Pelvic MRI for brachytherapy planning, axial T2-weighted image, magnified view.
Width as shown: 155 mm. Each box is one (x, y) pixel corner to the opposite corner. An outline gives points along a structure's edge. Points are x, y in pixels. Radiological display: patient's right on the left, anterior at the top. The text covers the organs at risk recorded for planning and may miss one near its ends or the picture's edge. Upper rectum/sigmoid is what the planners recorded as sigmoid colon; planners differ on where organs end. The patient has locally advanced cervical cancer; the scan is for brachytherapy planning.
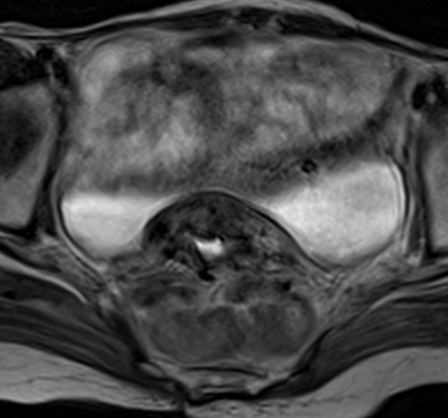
Organs at risk on this image: the bladder and the upper rectum/sigmoid colon. The bladder is 119 x 41 mm in width and depth on this image. The upper rectum/sigmoid colon lies across the midline. The upper rectum/sigmoid colon lies 9 mm from the bladder.
The bladder lies at outline 363,150 386,150 398,162 403,228 384,254 353,266 330,266 249,199 216,188 188,190 180,202 166,204 152,216 140,244 119,254 88,249 62,221 62,195 69,188 221,176 270,190 308,164.
The upper rectum/sigmoid colon occupies outline 152,270 176,273 188,285 202,285 214,292 233,292 240,285 287,285 315,306 315,322 296,346 266,358 230,363 173,358 159,351 124,315 124,292.